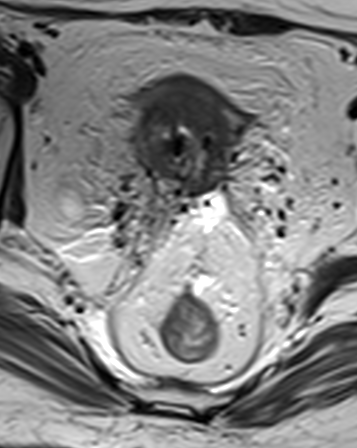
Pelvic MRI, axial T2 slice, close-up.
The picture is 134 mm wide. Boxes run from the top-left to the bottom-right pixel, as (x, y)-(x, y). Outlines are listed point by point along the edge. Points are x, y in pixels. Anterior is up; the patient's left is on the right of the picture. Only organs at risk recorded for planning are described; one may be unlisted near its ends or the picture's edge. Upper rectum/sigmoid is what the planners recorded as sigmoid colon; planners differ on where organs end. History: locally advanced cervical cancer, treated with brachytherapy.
Organs at risk on this image: the bladder and the rectum. The bladder measures 12 x 14 mm (width x depth). The rectum measures 22 x 27 mm (width x depth).
[{"name": "bladder", "at": "box (56, 186)-(87, 222)"}, {"name": "rectum", "at": "box (158, 294)-(216, 363)"}]